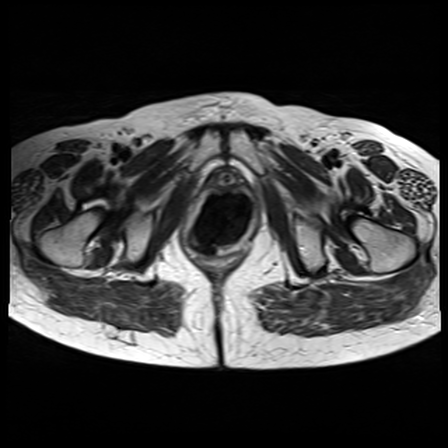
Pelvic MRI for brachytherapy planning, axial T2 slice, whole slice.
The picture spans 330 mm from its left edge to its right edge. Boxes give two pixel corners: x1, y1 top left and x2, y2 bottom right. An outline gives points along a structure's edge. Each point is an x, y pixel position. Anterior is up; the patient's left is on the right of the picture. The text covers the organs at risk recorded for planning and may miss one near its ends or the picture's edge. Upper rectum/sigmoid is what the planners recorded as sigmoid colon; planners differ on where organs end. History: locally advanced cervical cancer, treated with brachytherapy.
This image is taken about 3 cm below the center of the femoral heads. The rectum is 3.5 x 1.5 cm in width and depth here.
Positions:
- Rectum: outline 233,251 237,251 240,252 241,255 240,261 231,266 224,268 219,270 212,270 207,268 202,268 196,265 195,262 196,258 199,256 203,256 205,258 216,258 217,256 226,255